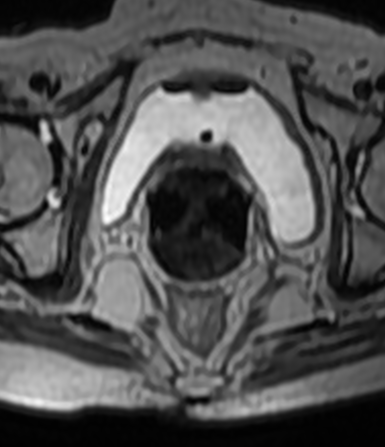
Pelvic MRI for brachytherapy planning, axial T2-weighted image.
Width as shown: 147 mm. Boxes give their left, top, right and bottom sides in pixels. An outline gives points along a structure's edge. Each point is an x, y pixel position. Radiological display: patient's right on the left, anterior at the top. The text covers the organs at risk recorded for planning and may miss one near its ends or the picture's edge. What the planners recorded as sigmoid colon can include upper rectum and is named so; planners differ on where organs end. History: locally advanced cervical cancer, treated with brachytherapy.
Organs at risk on this image: the urinary bladder and the rectum.
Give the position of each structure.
The urinary bladder lies at outline (184, 68) (235, 72) (258, 82) (290, 113) (321, 186) (323, 231) (313, 243) (288, 245) (270, 237) (262, 198) (231, 154) (188, 145) (156, 162) (125, 213) (105, 223) (105, 180) (143, 90).
Rectum: outline (172, 284) (178, 286) (184, 294) (209, 292) (215, 288) (225, 292) (227, 296) (225, 321) (213, 347) (194, 349) (176, 335) (174, 331) (176, 327) (170, 321) (168, 309) (170, 298) (166, 292) (168, 286).